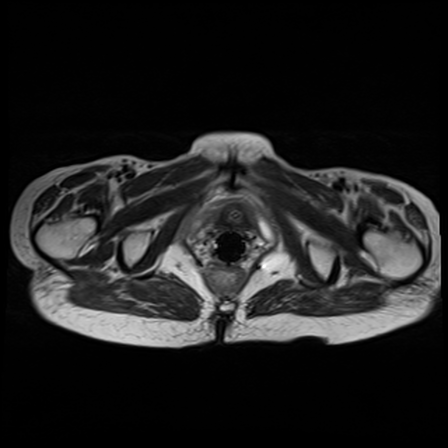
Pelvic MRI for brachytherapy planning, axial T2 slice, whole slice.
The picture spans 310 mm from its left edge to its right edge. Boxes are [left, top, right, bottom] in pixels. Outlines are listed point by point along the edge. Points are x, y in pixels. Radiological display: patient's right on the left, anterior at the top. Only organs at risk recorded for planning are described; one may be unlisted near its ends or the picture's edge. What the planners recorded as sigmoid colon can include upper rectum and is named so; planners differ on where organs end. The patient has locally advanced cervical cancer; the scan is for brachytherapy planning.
The slice passes about 3 cm below the center of the femoral heads. Organs at risk on this image: the bladder. The bladder measures 1.9 x 2.7 cm (width x depth).
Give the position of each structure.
The bladder occupies box [248, 204, 275, 243].